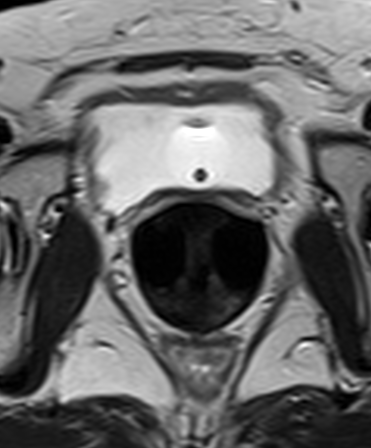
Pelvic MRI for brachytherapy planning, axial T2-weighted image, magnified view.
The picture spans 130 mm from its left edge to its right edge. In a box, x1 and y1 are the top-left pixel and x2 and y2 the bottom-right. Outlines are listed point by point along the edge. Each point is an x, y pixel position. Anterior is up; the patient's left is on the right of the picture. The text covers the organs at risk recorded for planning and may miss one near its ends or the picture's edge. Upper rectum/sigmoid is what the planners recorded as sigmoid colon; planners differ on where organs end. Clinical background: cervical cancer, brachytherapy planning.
The urinary bladder measures 73 x 47 mm (width x depth). The rectum is 27 x 21 mm in width and depth here.
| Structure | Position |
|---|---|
| urinary bladder | outline 160,82 242,82 267,98 279,110 279,182 260,195 232,189 154,192 120,214 104,210 89,192 76,123 98,95 |
| rectum | outline 170,338 239,342 239,348 223,382 210,395 201,395 167,354 164,345 |